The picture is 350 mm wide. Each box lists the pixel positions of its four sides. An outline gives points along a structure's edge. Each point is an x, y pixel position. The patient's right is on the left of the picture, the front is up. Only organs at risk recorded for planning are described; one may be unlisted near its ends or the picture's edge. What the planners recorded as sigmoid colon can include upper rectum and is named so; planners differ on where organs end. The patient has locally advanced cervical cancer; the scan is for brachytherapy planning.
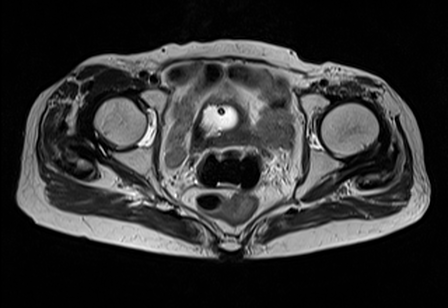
Pelvic MRI for brachytherapy planning, axial T2 slice, whole slice.
The slice passes near the widest part of the femoral heads. Organs at risk on this slice: the urinary bladder, the rectum and both femoral heads. The urinary bladder measures 65 x 50 mm (width x depth). A gap of 30 mm separates the urinary bladder from the rectum on this image. In this plane the right femoral head is 42 mm across and the left 46 mm.
[{"name": "urinary bladder", "at": "outline (209, 97) (237, 102) (245, 108) (251, 118) (251, 132) (263, 142) (270, 153) (268, 160) (255, 147) (247, 144) (206, 147) (199, 153) (189, 150) (195, 119) (200, 105)"}, {"name": "rectum", "at": "outline (202, 192) (219, 192) (230, 198) (252, 195) (256, 199) (256, 209) (241, 223) (228, 223) (196, 207) (196, 198)"}, {"name": "right femoral head", "at": "outline (108, 98) (129, 100) (146, 118) (144, 129) (128, 146) (116, 147) (94, 128) (94, 114)"}, {"name": "left femoral head", "at": "outline (343, 104) (360, 104) (377, 119) (377, 137) (368, 146) (349, 154) (335, 153) (322, 137) (325, 118)"}]